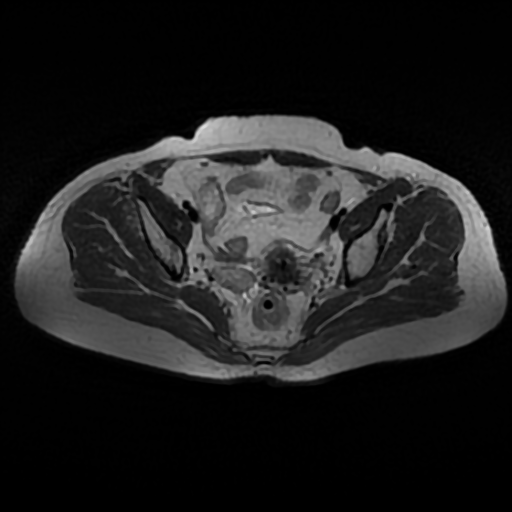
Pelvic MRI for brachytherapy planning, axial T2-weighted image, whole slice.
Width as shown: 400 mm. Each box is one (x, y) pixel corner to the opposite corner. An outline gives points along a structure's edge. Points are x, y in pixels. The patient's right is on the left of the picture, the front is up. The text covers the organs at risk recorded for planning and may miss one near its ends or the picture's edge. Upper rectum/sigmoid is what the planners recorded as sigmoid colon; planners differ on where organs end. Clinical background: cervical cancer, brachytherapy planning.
Level: about 3 cm above the center of the femoral heads. This slice includes the rectum. The rectum measures 2.9 x 3.0 cm (width x depth).
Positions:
- Rectum: outline 267,294 278,296 288,309 288,315 277,331 263,331 252,321 253,308